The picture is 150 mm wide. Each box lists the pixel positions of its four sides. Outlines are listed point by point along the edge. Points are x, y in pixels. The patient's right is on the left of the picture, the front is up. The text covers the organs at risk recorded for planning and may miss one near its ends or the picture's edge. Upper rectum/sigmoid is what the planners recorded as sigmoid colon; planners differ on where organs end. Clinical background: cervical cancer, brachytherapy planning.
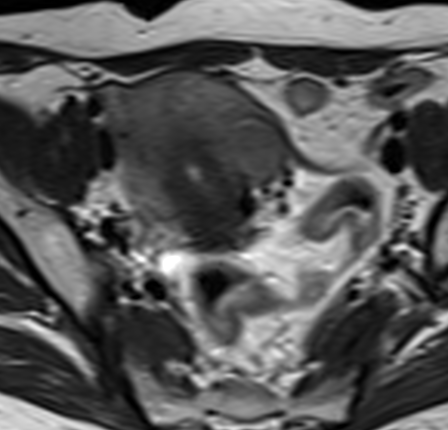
MRI of the female pelvis, axial T2-weighted image.
The upper rectum/sigmoid colon lies across the midline.
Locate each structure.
The upper rectum/sigmoid colon occupies outline (341, 180) (366, 180) (375, 199) (375, 233) (359, 261) (307, 304) (245, 313) (236, 335) (220, 341) (193, 301) (196, 270) (242, 264) (270, 285) (291, 285) (310, 270) (322, 270) (350, 245) (347, 227) (310, 239) (304, 214).